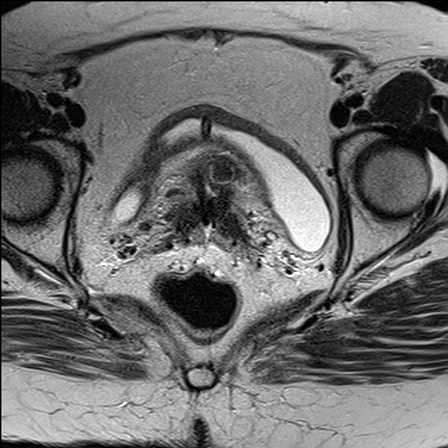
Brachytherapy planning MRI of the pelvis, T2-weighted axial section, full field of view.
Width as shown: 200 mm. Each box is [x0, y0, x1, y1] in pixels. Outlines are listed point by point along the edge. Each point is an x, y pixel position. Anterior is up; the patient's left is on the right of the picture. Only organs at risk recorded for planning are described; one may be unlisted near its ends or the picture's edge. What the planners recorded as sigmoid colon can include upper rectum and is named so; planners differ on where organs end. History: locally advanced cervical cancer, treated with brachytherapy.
Level: about 1 cm cranial to the center of the femoral heads. Organs at risk on this image: the bladder, the rectum and both femoral heads. The bladder is 9.9 x 6.8 cm in width and depth on this image.
The bladder is seen at outline 198,104 213,104 249,121 311,165 329,200 329,234 319,252 300,252 272,210 256,171 237,151 220,146 198,147 171,160 142,213 126,223 109,223 108,212 154,132 170,116.
The rectum occupies outline 198,268 235,286 240,291 238,305 228,325 206,340 193,338 150,290 153,279 164,272 186,273.
The right femoral head lies at outline 16,157 34,160 49,178 45,199 25,214 7,214 0,210 0,168.
The left femoral head lies at outline 384,151 406,151 422,163 427,177 420,199 403,207 381,207 367,199 367,167.